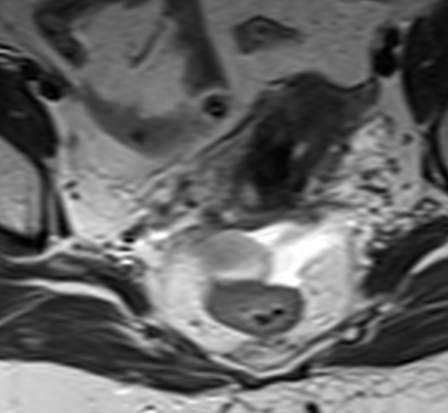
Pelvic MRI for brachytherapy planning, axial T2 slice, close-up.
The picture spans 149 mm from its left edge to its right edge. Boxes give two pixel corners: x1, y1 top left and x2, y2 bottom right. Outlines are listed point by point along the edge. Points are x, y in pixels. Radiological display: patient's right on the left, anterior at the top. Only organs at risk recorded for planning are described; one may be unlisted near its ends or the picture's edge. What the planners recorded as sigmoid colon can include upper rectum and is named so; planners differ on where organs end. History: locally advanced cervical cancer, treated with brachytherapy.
This slice includes the urinary bladder and the rectum. The urinary bladder measures 11 x 11 mm (width x depth). The rectum is 31 x 18 mm in width and depth here.
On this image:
- Urinary bladder: outline 212,88 218,91 225,88 231,91 234,97 231,113 221,119 212,119 206,116 203,110 203,97 206,91
- Rectum: outline 218,283 290,287 299,296 299,315 293,324 274,333 249,333 240,327 231,327 218,321 209,308 209,293